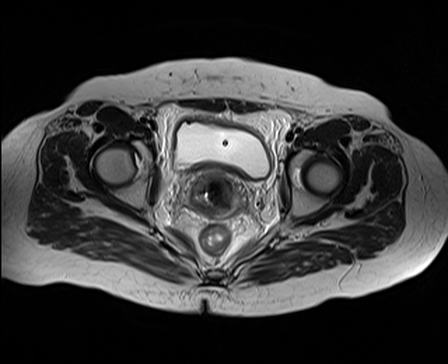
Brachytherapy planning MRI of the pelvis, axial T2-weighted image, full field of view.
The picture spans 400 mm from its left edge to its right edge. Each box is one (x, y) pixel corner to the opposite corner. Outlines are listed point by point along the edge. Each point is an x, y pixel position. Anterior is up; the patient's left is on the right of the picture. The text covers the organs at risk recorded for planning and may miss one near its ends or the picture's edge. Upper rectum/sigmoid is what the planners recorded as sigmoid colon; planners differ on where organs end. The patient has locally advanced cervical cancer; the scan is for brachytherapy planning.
This image is taken about 1.5 cm above the center of the femoral heads. This slice includes the urinary bladder, the rectum and both femoral heads. The urinary bladder is 88 x 56 mm in width and depth on this image. The rectum measures 28 x 30 mm (width x depth). A gap of 47 mm separates the urinary bladder from the rectum on this image.
The urinary bladder is seen at outline 184,118 217,119 249,129 269,153 269,171 258,179 251,179 227,164 199,164 186,171 175,171 172,168 172,140 175,126.
The rectum lies at outline 210,224 223,224 230,234 230,242 220,256 206,252 200,244 200,235.
Right femoral head: outline 108,149 126,150 133,160 135,174 121,184 107,182 98,174 98,160.
The left femoral head occupies outline 315,161 326,163 336,170 338,181 326,192 314,189 308,182 308,171.